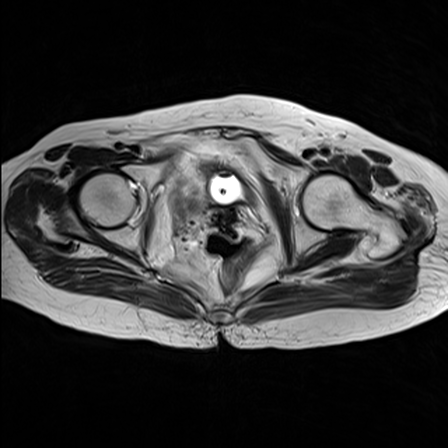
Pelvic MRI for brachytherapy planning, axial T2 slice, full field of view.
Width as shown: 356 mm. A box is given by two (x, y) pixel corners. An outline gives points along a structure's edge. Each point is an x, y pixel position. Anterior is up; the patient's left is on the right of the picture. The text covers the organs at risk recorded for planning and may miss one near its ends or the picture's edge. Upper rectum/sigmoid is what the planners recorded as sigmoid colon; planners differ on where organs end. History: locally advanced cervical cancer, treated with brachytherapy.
This image is taken about 1 cm caudal to the center of the femoral heads. The rectum is 55 x 51 mm in width and depth here.
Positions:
- Urinary bladder: outline (203, 163) (212, 163) (233, 171) (252, 193) (252, 200) (249, 203) (216, 205) (205, 210) (202, 205) (206, 198) (207, 177) (200, 167)
- Rectum: outline (248, 230) (269, 235) (272, 242) (251, 259) (237, 283) (224, 293) (220, 287) (216, 256) (205, 248) (206, 238) (210, 233) (214, 233) (231, 242) (238, 242)
- Right femoral head: outline (100, 172) (111, 172) (119, 175) (126, 182) (133, 195) (133, 207) (123, 219) (112, 226) (91, 224) (83, 216) (79, 207) (79, 193) (81, 185) (88, 178)